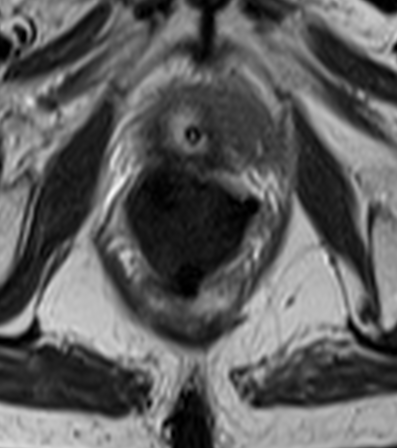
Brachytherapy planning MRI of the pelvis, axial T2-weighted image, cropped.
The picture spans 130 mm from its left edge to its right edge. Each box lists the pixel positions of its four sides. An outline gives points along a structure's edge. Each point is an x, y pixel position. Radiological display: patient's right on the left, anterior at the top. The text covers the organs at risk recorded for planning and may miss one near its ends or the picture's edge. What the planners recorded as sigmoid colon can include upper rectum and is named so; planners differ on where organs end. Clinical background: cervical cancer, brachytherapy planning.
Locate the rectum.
Outline (225, 282) (239, 282) (242, 299) (205, 336) (165, 336) (142, 309) (145, 286) (199, 296).
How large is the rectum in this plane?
The rectum measures 3.4 x 1.9 cm (width x depth).
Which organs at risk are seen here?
This slice includes the bladder and the rectum.
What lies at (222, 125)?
Bladder.
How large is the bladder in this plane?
The bladder measures 3.9 x 2.4 cm (width x depth).